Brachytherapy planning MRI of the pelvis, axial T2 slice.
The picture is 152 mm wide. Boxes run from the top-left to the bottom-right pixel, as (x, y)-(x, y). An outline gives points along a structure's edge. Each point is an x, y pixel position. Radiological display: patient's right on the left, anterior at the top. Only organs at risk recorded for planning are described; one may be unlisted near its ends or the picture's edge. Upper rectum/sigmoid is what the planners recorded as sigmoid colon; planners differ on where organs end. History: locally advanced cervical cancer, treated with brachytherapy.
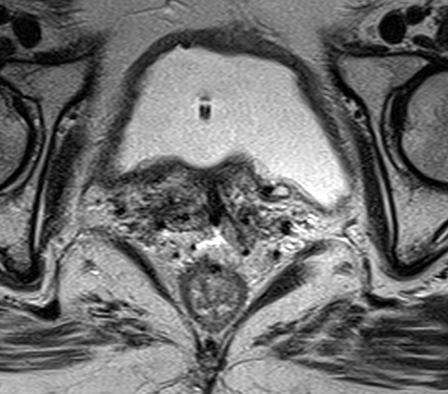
Organs at risk on this slice: the bladder and the rectum. The bladder is 86 x 62 mm in width and depth on this image. The rectum measures 22 x 23 mm (width x depth). The bladder and the rectum lie 31 mm apart at their closest.
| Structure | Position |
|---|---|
| bladder | box (101, 26)-(352, 207) |
| rectum | box (178, 259)-(242, 326) |